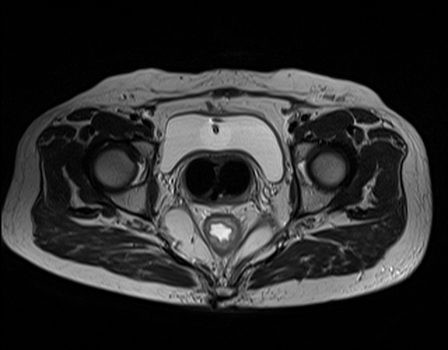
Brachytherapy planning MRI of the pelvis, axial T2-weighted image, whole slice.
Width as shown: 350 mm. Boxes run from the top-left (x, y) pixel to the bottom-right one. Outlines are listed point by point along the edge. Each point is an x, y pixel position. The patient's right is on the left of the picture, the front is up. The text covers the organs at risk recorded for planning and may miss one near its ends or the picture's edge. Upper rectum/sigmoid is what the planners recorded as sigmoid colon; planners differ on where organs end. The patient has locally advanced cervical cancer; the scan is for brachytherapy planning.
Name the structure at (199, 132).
Urinary bladder.
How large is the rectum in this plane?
The rectum is 31 x 31 mm in width and depth here.
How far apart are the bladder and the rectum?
The urinary bladder and the rectum lie 39 mm apart at their closest.
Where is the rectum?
Outline 207,212 233,214 240,223 240,235 227,249 216,249 210,242 202,226.
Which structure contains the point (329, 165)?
Left femoral head.
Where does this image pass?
Level: about 1.5 cm above the center of the femoral heads.